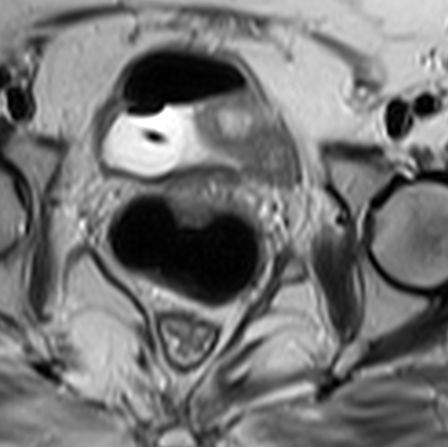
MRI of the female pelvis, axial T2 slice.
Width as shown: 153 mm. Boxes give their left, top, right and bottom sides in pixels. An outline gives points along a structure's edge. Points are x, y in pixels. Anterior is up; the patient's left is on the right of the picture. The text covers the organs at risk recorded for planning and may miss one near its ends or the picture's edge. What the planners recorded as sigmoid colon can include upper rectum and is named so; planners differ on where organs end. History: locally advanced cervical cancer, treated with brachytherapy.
Organs at risk on this image: the bladder and the rectum. The bladder measures 7.1 x 5.0 cm (width x depth).
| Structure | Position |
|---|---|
| bladder | outline (162, 41) (224, 49) (249, 67) (300, 158) (297, 180) (260, 184) (217, 165) (125, 180) (100, 165) (100, 107) (125, 67) |
| rectum | outline (169, 315) (176, 319) (184, 315) (187, 319) (198, 319) (213, 326) (217, 333) (213, 348) (209, 348) (187, 366) (176, 366) (169, 363) (158, 337) (158, 326) (162, 319) |